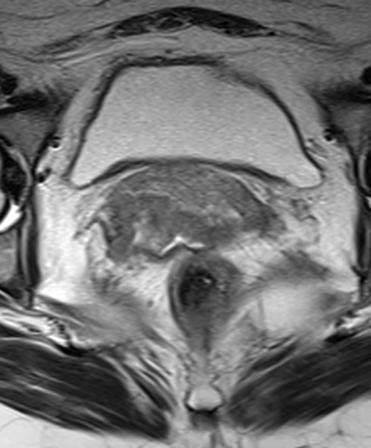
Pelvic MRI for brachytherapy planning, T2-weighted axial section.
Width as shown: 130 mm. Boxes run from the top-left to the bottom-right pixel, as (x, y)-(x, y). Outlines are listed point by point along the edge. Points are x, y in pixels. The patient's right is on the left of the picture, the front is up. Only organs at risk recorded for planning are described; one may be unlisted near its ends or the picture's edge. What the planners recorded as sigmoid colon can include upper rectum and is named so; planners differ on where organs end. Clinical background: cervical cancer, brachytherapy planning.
The rectum measures 26 x 29 mm (width x depth). The urinary bladder and the rectum lie 32 mm apart at their closest.
The urinary bladder occupies outline (131, 58) (218, 59) (242, 83) (270, 92) (322, 163) (322, 188) (301, 190) (208, 163) (122, 165) (83, 188) (70, 186) (67, 170) (102, 83).
The rectum lies at outline (190, 259) (220, 259) (245, 281) (236, 313) (202, 340) (186, 336) (172, 313) (174, 286).